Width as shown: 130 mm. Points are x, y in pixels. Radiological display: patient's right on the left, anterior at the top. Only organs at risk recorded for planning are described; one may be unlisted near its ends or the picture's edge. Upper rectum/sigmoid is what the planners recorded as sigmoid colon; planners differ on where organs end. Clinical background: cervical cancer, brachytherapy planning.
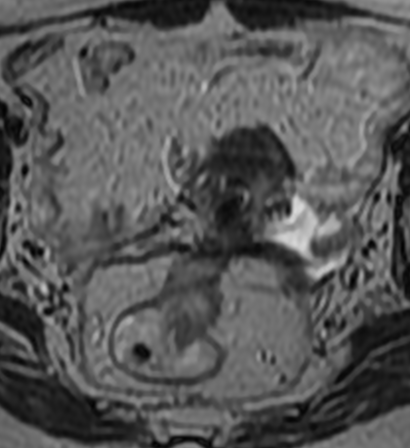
MRI of the female pelvis, axial T2-weighted image, magnified view.
Organs at risk on this slice: the upper rectum/sigmoid colon.
The upper rectum/sigmoid colon lies at (164, 338).